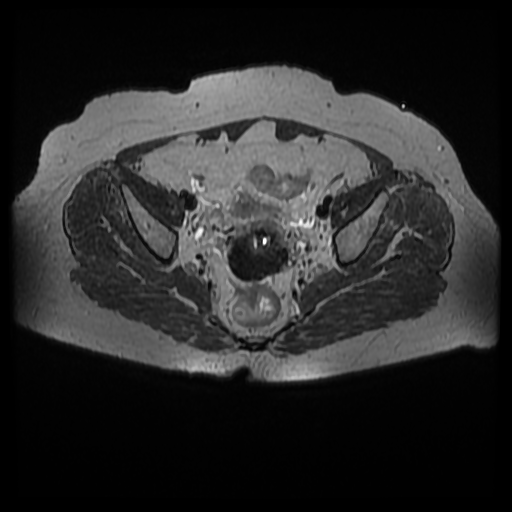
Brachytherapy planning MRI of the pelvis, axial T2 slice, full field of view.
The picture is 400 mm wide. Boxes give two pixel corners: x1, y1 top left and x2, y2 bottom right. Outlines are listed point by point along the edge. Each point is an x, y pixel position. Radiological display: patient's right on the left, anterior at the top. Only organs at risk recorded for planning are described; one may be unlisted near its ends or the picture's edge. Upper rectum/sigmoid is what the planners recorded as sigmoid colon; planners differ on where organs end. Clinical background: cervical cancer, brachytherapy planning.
Level: about 3.5 cm cranial to the center of the femoral heads. This slice includes the bladder and the rectum.
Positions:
- Bladder: outline 239,185 242,186 243,190 260,206 276,207 279,210 278,213 240,216 228,211 226,208 226,203 229,197
- Rectum: box x1=234 y1=285 x2=279 y2=326